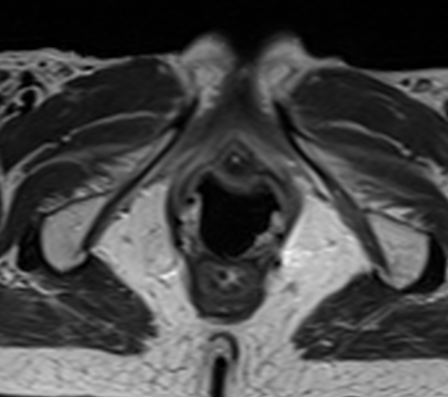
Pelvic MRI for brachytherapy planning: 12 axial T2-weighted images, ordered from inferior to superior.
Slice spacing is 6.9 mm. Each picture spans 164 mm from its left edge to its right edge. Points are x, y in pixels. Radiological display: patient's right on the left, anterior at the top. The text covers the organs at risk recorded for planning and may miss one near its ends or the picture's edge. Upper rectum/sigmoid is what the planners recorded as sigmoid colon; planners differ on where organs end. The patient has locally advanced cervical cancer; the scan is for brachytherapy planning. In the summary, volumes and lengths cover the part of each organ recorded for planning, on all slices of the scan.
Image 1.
Points: rectum (220, 286). The rectum is 24 x 21 mm in width and depth here.
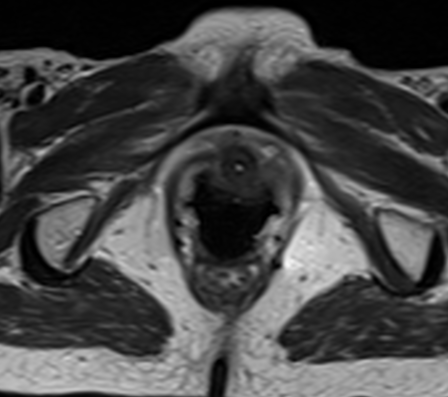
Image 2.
Points: rectum (223, 286). The rectum measures 26 x 18 mm (width x depth).
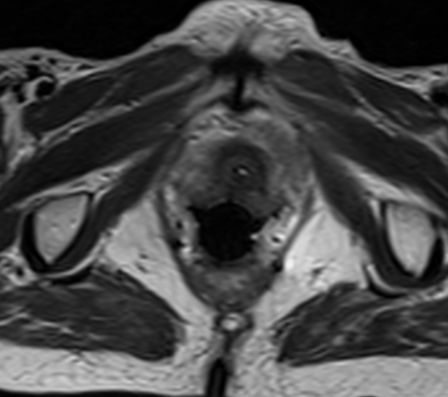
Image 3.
Points: rectum (231, 286). The rectum measures 27 x 16 mm (width x depth).
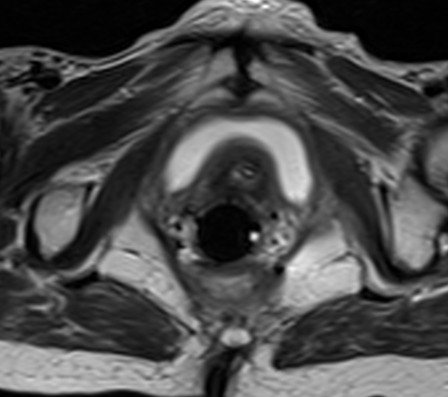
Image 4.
Points: bladder (273, 138), rectum (228, 284). The rectum measures 27 x 14 mm (width x depth).
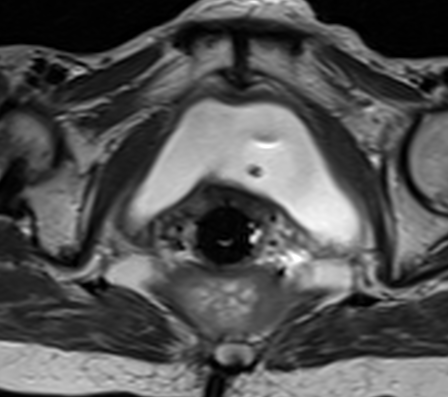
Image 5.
Points: bladder (265, 146), rectum (220, 299). The rectum is 42 x 22 mm in width and depth here.
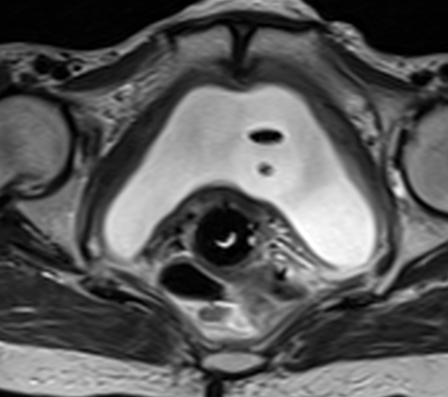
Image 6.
Points: bladder (265, 141), rectum (233, 310). The rectum measures 53 x 31 mm (width x depth).
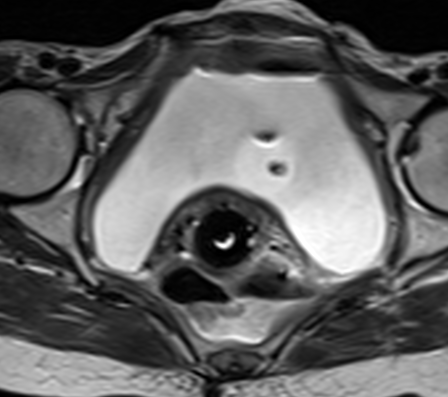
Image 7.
Points: bladder (276, 133), rectum (249, 310). The bladder measures 109 x 81 mm (width x depth). The bladder and the rectum lie 6 mm apart at their closest.
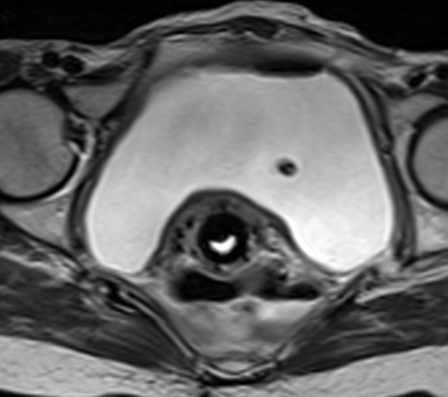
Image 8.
Points: bladder (292, 133), rectum (260, 305). The bladder and the rectum lie 7 mm apart at their closest.
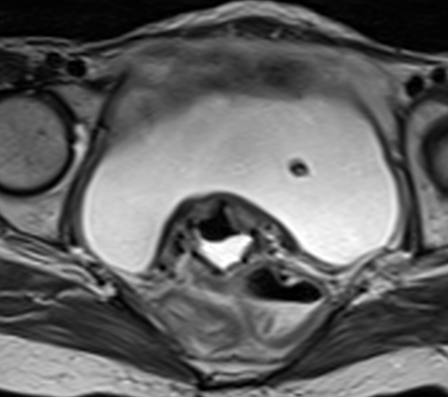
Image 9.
Points: bladder (315, 167), upper rectum/sigmoid (268, 305). The upper rectum/sigmoid lies across the midline. The upper rectum/sigmoid lies 6 mm from the bladder.
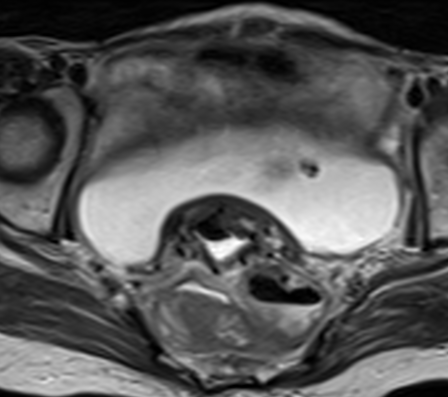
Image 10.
Points: bladder (334, 194), upper rectum/sigmoid (273, 307). The upper rectum/sigmoid is seen across the midline. The upper rectum/sigmoid lies 8 mm from the bladder.
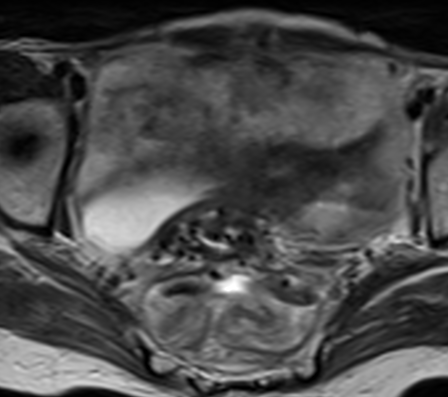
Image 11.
Points: bladder (125, 215), upper rectum/sigmoid (244, 310). The bladder is 54 x 33 mm in width and depth on this image. The upper rectum/sigmoid lies across the midline.
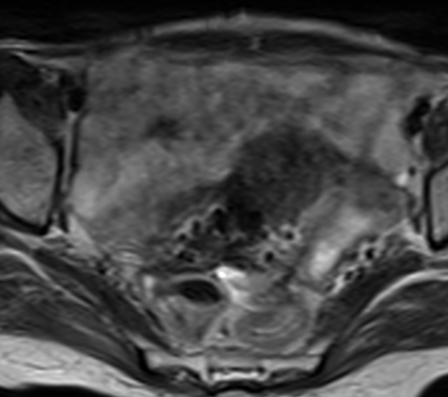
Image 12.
Points: upper rectum/sigmoid (223, 307). The upper rectum/sigmoid lies across the midline.
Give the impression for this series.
Bladder, as recorded: about 212 mL, 5.9 cm tall. Rectum, recorded part: about 38 mL over 5.5 cm. The recorded part of the upper rectum/sigmoid is 3.1 cm tall, about 47 mL. The rectum is deepest on image 7 (34 mm front to back).